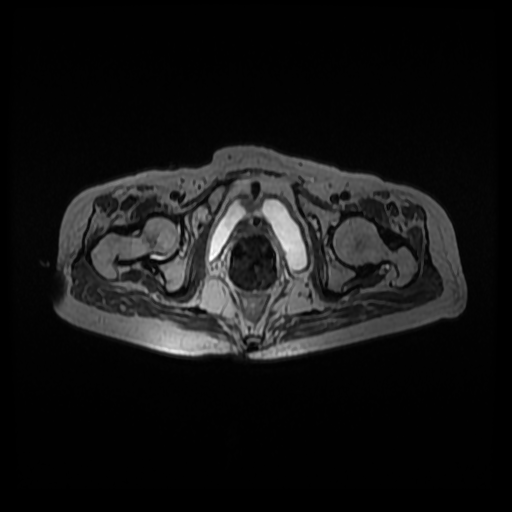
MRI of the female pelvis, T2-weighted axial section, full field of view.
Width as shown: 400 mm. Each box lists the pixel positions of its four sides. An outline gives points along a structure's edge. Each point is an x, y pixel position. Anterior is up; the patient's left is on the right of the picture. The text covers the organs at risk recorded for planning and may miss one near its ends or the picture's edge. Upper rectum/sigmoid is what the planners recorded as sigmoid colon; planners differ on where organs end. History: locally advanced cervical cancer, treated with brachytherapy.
The slice passes about 1 cm caudal to the center of the femoral heads. This slice includes the bladder and the rectum. The bladder measures 80 x 63 mm (width x depth). The rectum is 23 x 22 mm in width and depth here.
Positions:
- Bladder: outline (264, 193) (281, 195) (293, 206) (310, 248) (310, 267) (307, 271) (295, 273) (287, 268) (275, 237) (267, 224) (261, 218) (251, 215) (238, 222) (234, 232) (216, 255) (215, 260) (210, 260) (212, 234) (217, 220) (228, 202) (238, 196) (248, 196) (257, 203)
- Rectum: box left=238, top=293, right=266, bottom=320